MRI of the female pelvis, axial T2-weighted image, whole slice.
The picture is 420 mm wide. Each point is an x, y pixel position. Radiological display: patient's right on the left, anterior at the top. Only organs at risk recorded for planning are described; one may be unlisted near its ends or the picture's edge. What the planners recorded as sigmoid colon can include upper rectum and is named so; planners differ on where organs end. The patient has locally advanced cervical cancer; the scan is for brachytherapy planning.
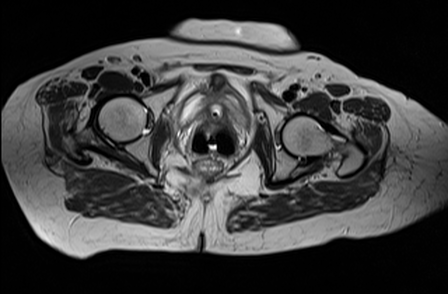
This image is taken near the widest part of the femoral heads.
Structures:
- Bladder: (220, 90)
- Rectum: (207, 168)
- Right femoral head: (121, 119)